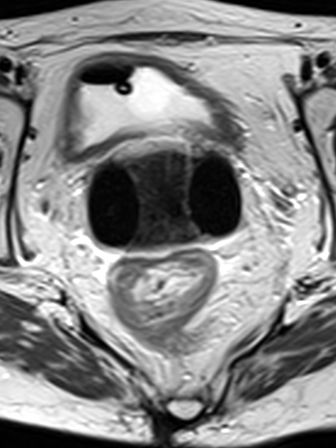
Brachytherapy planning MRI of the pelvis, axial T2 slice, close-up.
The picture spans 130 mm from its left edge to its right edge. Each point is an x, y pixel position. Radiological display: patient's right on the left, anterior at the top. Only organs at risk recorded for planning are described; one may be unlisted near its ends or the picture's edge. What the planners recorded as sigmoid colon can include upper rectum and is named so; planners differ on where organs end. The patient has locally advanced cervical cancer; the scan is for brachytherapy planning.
This slice includes the bladder and the rectum. The rectum measures 4.3 x 4.1 cm (width x depth). The bladder and the rectum lie 40 mm apart at their closest.
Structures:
- Bladder: (110, 98)
- Rectum: (156, 297)